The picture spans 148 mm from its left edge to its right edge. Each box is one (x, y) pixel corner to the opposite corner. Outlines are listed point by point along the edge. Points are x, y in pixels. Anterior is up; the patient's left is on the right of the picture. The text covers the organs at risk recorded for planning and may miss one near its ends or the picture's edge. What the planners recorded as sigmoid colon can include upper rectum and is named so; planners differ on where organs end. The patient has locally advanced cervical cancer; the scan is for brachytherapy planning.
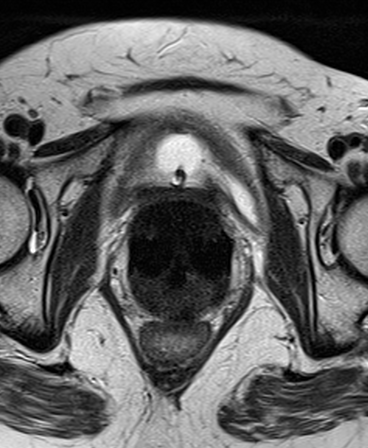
Pelvic MRI, T2-weighted axial section, magnified view.
The urinary bladder is 62 x 49 mm in width and depth on this image. The rectum measures 29 x 18 mm (width x depth). A gap of 42 mm separates the urinary bladder from the rectum on this image.
The urinary bladder occupies outline 174,108 202,117 230,140 257,190 263,209 260,227 251,227 223,196 207,190 150,188 122,212 111,212 112,192 137,140.
The rectum lies at outline 148,321 181,327 207,322 210,324 212,330 207,341 196,353 184,359 160,363 148,356 143,345 142,327.